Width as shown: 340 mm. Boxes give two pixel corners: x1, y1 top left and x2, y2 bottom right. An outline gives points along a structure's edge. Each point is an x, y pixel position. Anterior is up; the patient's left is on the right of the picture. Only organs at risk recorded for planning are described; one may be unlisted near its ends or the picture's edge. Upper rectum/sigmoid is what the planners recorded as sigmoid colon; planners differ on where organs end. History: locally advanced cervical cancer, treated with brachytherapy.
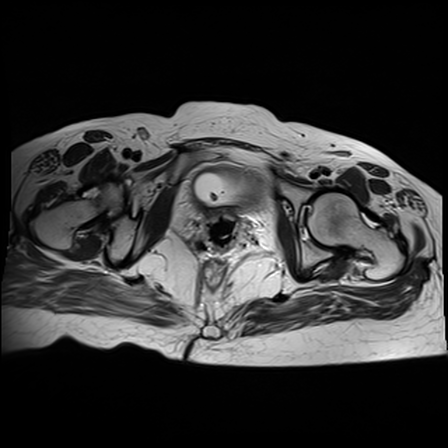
Pelvic MRI for brachytherapy planning, axial T2-weighted image, whole slice.
This image is taken about 2 cm caudal to the center of the femoral heads.
The urinary bladder occupies box x1=193 y1=168 x2=264 y2=206.
Rectum: box x1=203 y1=259 x2=224 y2=289.